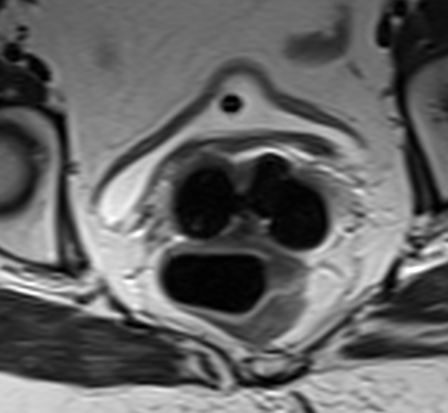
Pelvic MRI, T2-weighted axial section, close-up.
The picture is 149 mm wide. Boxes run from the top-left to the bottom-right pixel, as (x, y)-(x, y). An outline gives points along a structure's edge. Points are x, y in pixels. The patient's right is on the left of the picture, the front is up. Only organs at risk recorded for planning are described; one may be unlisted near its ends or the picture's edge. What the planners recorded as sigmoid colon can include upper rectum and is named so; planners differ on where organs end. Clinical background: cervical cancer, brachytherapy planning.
Organs at risk on this slice: the bladder and the rectum.
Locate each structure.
The bladder occupies outline (240, 60) (262, 66) (290, 100) (327, 113) (361, 138) (364, 159) (336, 162) (308, 147) (265, 138) (200, 141) (156, 172) (128, 225) (100, 225) (91, 212) (100, 178) (131, 144) (190, 107) (221, 66).
The rectum is seen at outline (181, 240) (268, 249) (302, 262) (308, 287) (299, 318) (259, 349) (221, 336) (169, 299) (156, 280) (159, 256).